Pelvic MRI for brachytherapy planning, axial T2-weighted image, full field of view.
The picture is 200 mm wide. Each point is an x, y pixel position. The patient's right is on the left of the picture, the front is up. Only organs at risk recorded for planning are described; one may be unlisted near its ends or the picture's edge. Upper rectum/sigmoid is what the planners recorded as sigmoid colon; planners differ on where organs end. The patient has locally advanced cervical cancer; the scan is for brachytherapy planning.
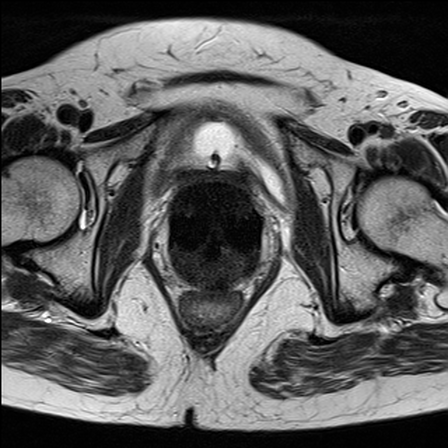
This image is taken about 1.5 cm caudal to the center of the femoral heads. This slice includes the urinary bladder and the rectum. The urinary bladder is 6.2 x 4.9 cm in width and depth on this image. The urinary bladder and the rectum lie 42 mm apart at their closest.
The urinary bladder lies at (214, 137).
Rectum: (200, 310).